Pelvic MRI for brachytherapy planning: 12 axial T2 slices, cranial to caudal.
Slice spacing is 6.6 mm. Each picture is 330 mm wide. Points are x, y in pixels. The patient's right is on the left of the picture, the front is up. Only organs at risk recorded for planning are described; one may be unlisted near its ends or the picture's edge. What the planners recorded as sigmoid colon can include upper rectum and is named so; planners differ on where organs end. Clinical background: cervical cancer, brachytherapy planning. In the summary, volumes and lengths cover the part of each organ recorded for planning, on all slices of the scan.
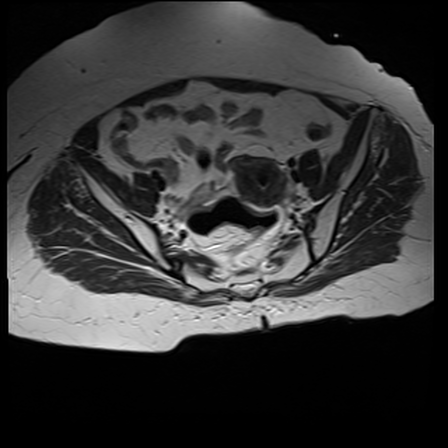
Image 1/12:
Level: about 6 cm above the center of the femoral heads. Points: upper rectum/sigmoid colon (203, 219). The upper rectum/sigmoid colon is seen across the midline.
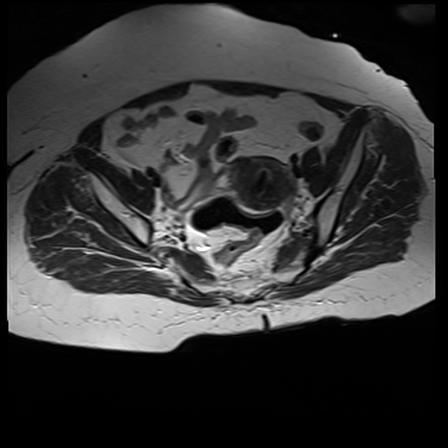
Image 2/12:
The slice passes about 5.5 cm cranial to the center of the femoral heads. Points: upper rectum/sigmoid colon (221, 212). The upper rectum/sigmoid colon is seen across the midline.
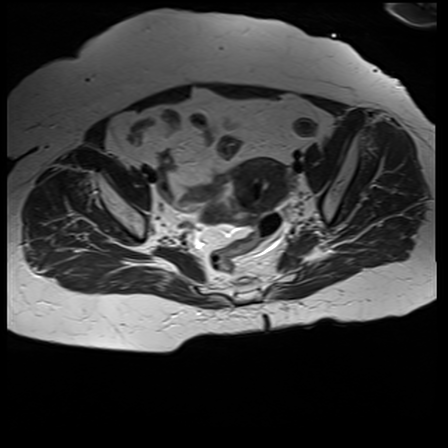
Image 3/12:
The slice passes about 5 cm above the center of the femoral heads. Points: upper rectum/sigmoid colon (263, 227). The upper rectum/sigmoid colon lies across the midline.
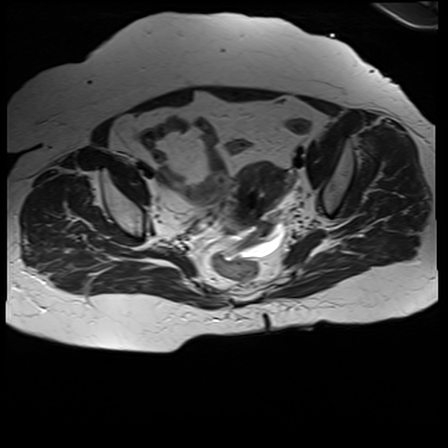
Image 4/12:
Level: about 4 cm cranial to the center of the femoral heads. Points: upper rectum/sigmoid colon (234, 269).
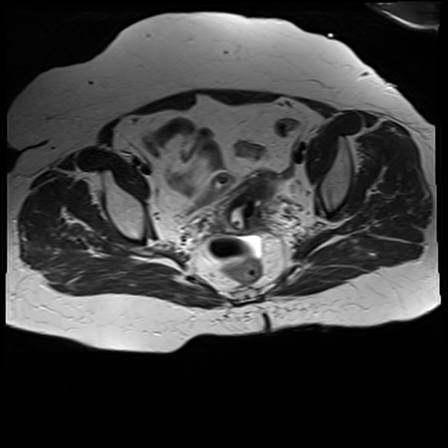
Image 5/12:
The slice passes about 3.5 cm above the center of the femoral heads. Points: bladder (223, 182). The bladder measures 34 x 28 mm (width x depth).
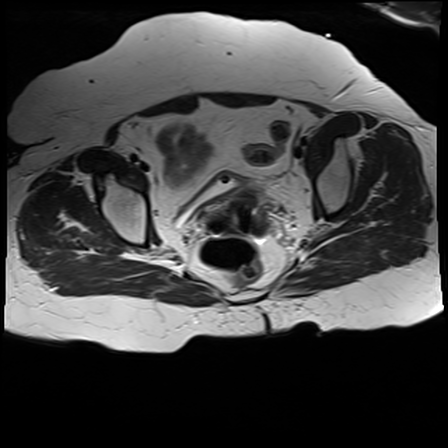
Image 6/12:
The slice passes about 3 cm above the center of the femoral heads. Points: bladder (226, 181), rectum (230, 263). The rectum is 52 x 40 mm in width and depth here.
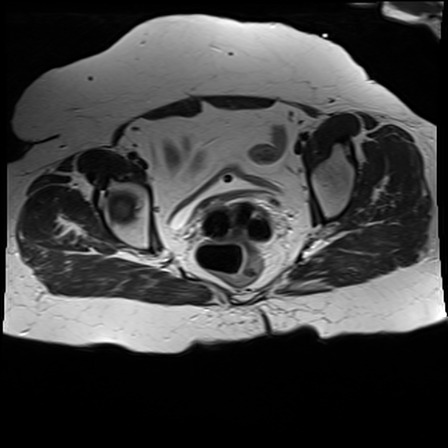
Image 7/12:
The slice passes about 2 cm cranial to the center of the femoral heads. Points: bladder (228, 178), rectum (235, 262).
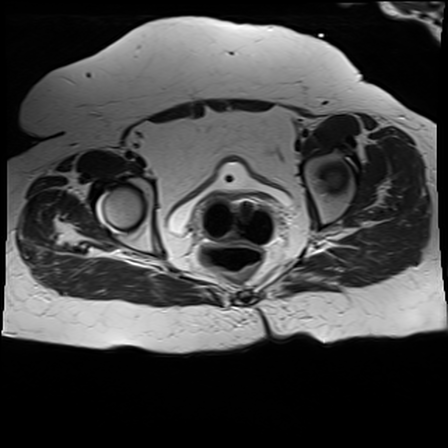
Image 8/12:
Level: about 1.5 cm cranial to the center of the femoral heads. Points: bladder (233, 174), rectum (235, 262), right femoral head (123, 209). The rectum is 49 x 30 mm in width and depth here.
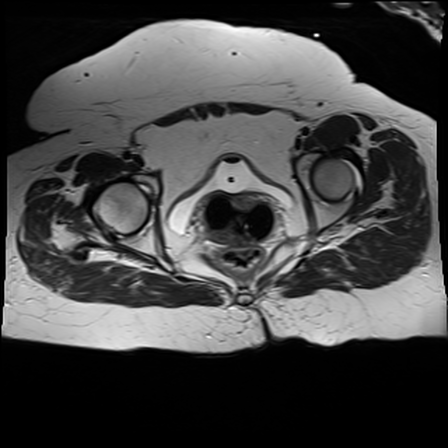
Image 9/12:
The slice passes about 1 cm cranial to the center of the femoral heads. Points: bladder (233, 172), rectum (240, 263), right femoral head (123, 206), left femoral head (332, 179).
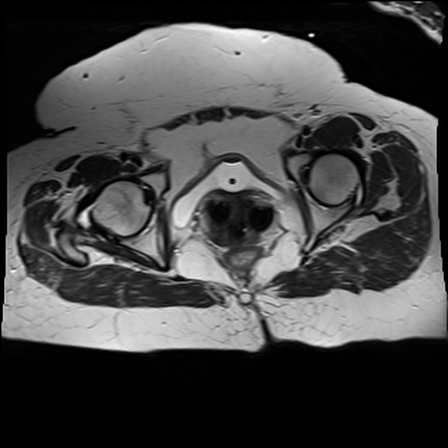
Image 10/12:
This image is taken near the widest part of the femoral heads. Points: bladder (234, 172), rectum (242, 258), right femoral head (123, 207), left femoral head (333, 178).
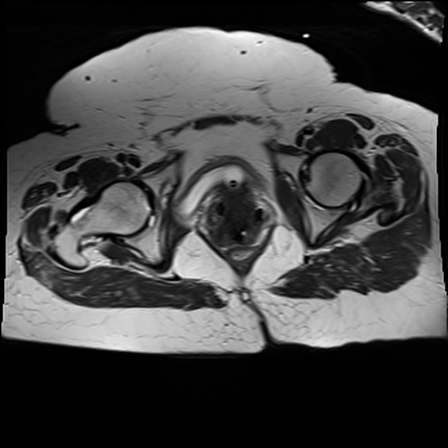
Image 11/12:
Level: near the center of the femoral heads. Points: bladder (231, 172), rectum (241, 258), left femoral head (333, 178).
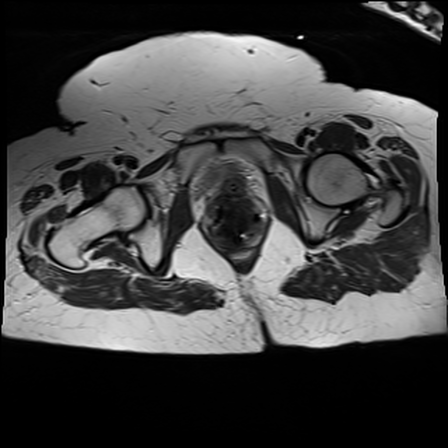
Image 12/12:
The slice passes about 1 cm caudal to the center of the femoral heads. Points: rectum (241, 259), left femoral head (335, 178).
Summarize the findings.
- Bladder, as recorded: about 63 mL, 5.0 cm tall.
- The recorded part of the rectum is 5.3 cm tall, about 42 mL.
- The recorded part of the upper rectum/sigmoid colon is 2.6 cm tall, about 34 mL.
- The rectum is deepest on image 6 (40 mm front to back).
- The femoral heads are widest near image 10.